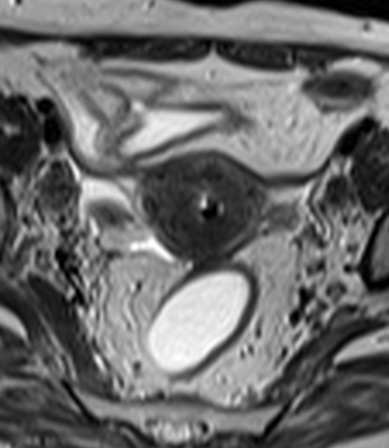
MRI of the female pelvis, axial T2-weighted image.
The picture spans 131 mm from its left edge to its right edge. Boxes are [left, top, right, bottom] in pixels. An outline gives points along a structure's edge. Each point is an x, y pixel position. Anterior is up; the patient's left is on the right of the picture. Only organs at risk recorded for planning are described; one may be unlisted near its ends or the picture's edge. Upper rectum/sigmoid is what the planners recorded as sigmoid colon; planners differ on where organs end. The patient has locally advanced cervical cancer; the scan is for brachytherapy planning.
The rectum is 38 x 37 mm in width and depth here.
Structures:
- Rectum: outline 207,266 252,273 256,304 242,331 211,362 194,372 159,369 146,352 146,331 159,307